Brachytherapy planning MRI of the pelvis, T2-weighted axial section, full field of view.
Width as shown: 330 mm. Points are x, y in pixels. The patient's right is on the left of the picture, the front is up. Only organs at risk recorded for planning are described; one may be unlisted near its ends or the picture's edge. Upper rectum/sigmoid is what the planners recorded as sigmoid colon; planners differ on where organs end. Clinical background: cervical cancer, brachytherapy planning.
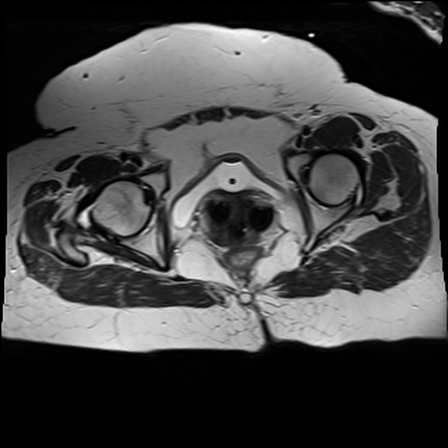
The slice passes near the widest part of the femoral heads. The bladder measures 87 x 61 mm (width x depth). The rectum measures 27 x 16 mm (width x depth). A gap of 37 mm separates the bladder from the rectum on this image.
Bladder: (234, 172).
The rectum lies at (242, 258).
The right femoral head is seen at (123, 207).
The left femoral head is seen at (333, 178).